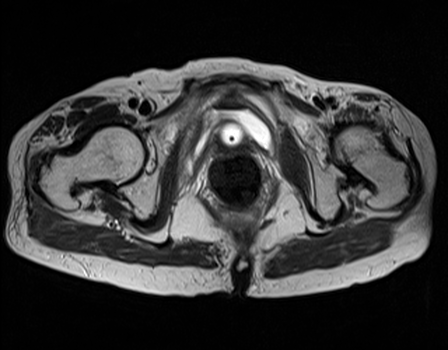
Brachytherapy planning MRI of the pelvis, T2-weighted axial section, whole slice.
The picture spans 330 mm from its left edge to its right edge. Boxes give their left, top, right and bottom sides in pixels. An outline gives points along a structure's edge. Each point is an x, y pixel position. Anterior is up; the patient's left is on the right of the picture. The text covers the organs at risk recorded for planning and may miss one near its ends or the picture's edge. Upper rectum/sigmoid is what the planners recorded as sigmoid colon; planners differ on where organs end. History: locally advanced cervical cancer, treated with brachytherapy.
The slice passes about 1.5 cm below the center of the femoral heads. A gap of 31 mm separates the bladder from the rectum on this image.
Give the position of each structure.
Bladder: outline (230, 93) (238, 93) (245, 97) (265, 116) (273, 129) (275, 150) (270, 153) (265, 149) (234, 118) (220, 118) (213, 135) (193, 165) (193, 171) (189, 174) (186, 171) (186, 158) (203, 118) (220, 98).
The rectum lies at box left=218, top=204, right=258, bottom=229.